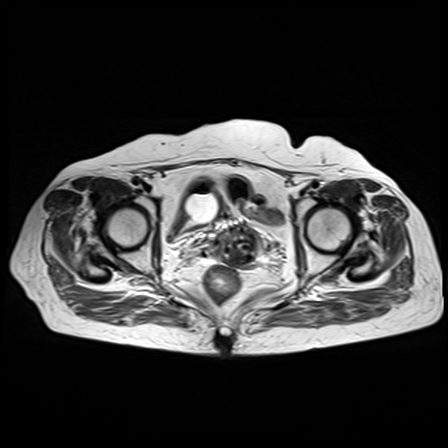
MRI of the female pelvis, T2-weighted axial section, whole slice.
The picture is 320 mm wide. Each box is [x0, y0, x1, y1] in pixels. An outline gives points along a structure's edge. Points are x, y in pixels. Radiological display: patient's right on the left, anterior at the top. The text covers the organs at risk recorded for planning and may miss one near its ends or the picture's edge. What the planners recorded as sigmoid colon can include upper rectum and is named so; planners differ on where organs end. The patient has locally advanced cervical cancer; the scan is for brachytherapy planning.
Level: about 1 cm cranial to the center of the femoral heads. Organs at risk on this slice: the bladder, the rectum and both femoral heads. The bladder measures 45 x 48 mm (width x depth).
Positions:
- Bladder: outline 203,175 209,177 216,184 216,191 228,207 227,214 209,226 193,228 179,235 174,241 170,241 167,238 167,233 178,216 181,202 191,181 195,177
- Rectum: outline 212,265 231,266 238,273 238,289 220,304 214,301 203,283 205,272
- Right femoral head: outline 121,209 132,209 139,212 147,220 147,233 130,247 119,245 105,231 108,220
- Left femoral head: outline 321,209 340,210 349,219 350,231 345,241 336,248 322,249 315,247 310,240 308,224 312,216